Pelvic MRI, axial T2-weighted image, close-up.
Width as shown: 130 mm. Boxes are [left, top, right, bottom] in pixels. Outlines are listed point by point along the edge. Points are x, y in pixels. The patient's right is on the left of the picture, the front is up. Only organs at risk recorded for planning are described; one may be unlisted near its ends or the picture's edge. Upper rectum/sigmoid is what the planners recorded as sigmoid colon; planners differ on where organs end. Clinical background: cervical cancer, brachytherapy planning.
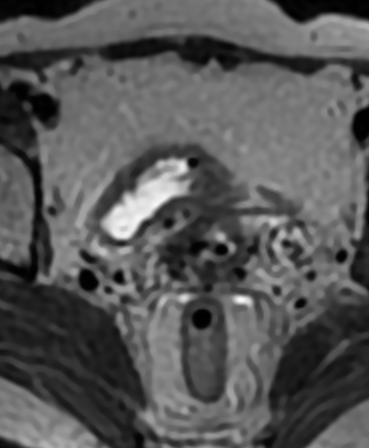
Organs at risk on this image: the urinary bladder and the rectum.
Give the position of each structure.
Urinary bladder: outline 156,144 194,146 214,154 244,184 244,196 176,200 126,240 108,242 94,236 88,228 88,216 96,196 122,162.
The rectum lies at outline 194,298 218,302 226,332 226,370 212,398 194,396 182,380 182,316.